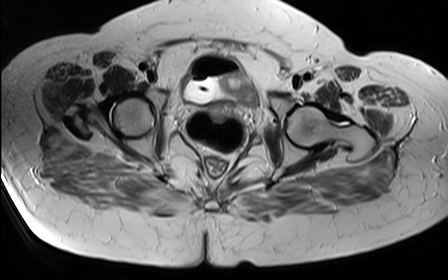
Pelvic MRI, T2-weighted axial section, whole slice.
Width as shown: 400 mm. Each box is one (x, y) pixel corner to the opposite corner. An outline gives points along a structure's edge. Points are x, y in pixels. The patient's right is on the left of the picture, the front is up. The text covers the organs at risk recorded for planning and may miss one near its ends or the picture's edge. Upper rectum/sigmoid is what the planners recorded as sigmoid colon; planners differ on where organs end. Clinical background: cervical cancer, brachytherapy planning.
Level: near the center of the femoral heads. The rectum is 21 x 19 mm in width and depth here. The bladder and the rectum lie 46 mm apart at their closest.
The bladder occupies box (181, 52) to (259, 107).
Rectum: box (204, 157) to (227, 177).
Right femoral head: box (115, 99) to (152, 135).